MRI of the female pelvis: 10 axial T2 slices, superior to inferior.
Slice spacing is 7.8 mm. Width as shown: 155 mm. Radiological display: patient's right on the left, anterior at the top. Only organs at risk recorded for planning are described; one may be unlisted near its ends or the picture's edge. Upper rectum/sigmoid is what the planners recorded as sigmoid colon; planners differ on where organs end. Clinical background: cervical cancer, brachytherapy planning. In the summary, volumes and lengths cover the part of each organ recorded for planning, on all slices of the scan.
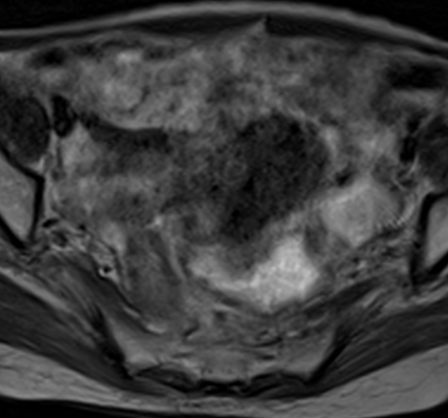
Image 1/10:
This slice includes the upper rectum/sigmoid colon. The upper rectum/sigmoid colon lies to the patient's right of the midline.
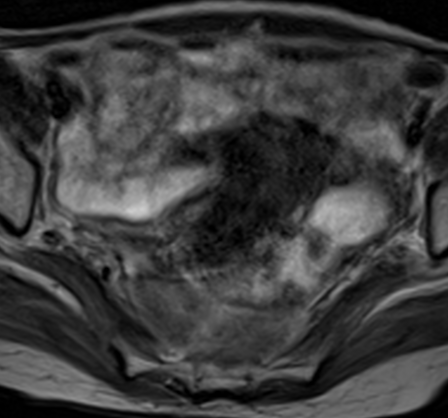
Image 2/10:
Organs at risk on this slice: the upper rectum/sigmoid colon. The upper rectum/sigmoid colon lies across the midline.
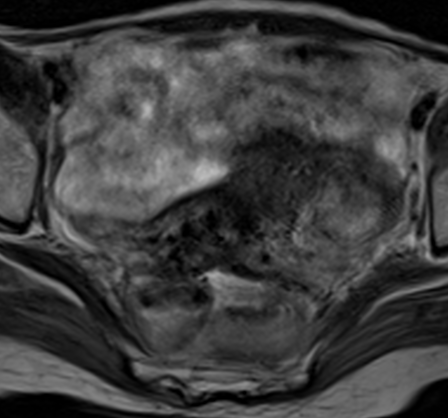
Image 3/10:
This slice includes the upper rectum/sigmoid colon. The upper rectum/sigmoid colon is seen across the midline.
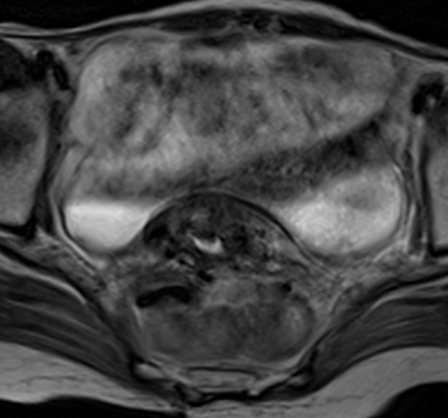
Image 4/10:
Organs at risk on this image: the urinary bladder and the upper rectum/sigmoid colon. The upper rectum/sigmoid colon lies across the midline. The upper rectum/sigmoid colon comes within 9 mm of the urinary bladder.
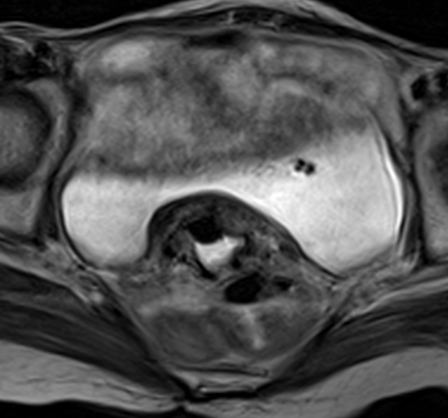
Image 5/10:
Organs at risk on this image: the urinary bladder and the upper rectum/sigmoid colon. The urinary bladder is 122 x 66 mm in width and depth on this image. The upper rectum/sigmoid colon lies across the midline. The upper rectum/sigmoid colon comes within 5 mm of the urinary bladder.
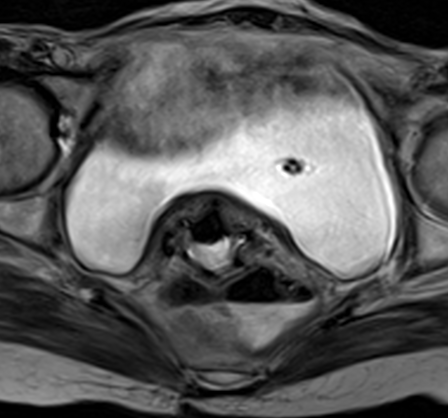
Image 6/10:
Organs at risk on this slice: the urinary bladder and the rectum. The rectum is 52 x 27 mm in width and depth here. A gap of 8 mm separates the urinary bladder from the rectum on this image.
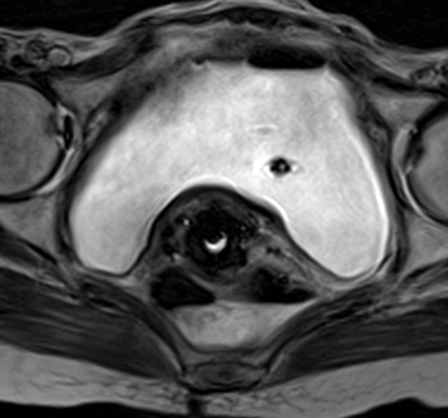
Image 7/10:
Organs at risk on this image: the urinary bladder and the rectum. The urinary bladder and the rectum lie 8 mm apart at their closest.
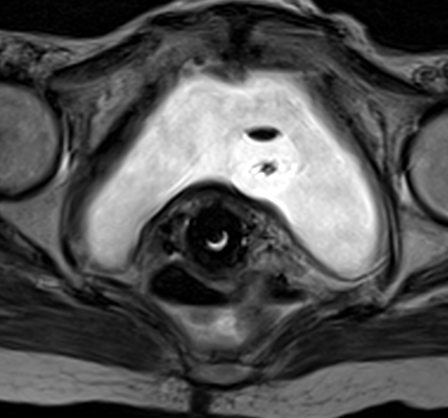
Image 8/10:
This slice includes the urinary bladder and the rectum. The urinary bladder is 111 x 76 mm in width and depth on this image. The urinary bladder and the rectum lie 5 mm apart at their closest.
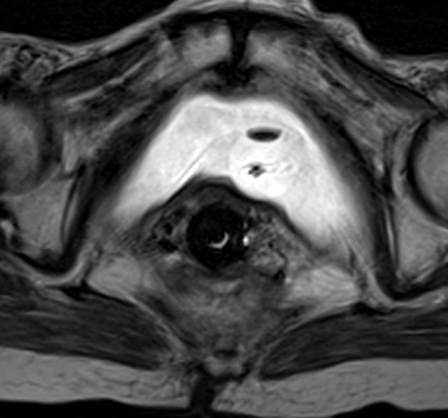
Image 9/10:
Organs at risk on this image: the urinary bladder and the rectum. The urinary bladder is 89 x 64 mm in width and depth on this image. The rectum is 41 x 30 mm in width and depth here.
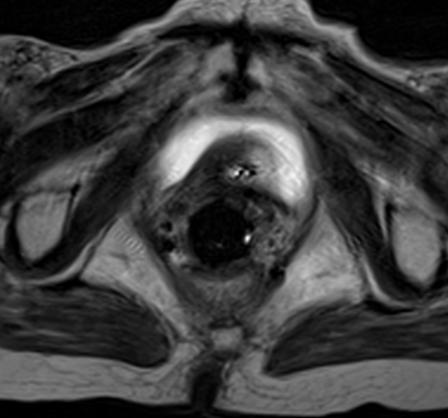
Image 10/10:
Organs at risk on this slice: the urinary bladder and the rectum.
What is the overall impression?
The urinary bladder takes up about 196 mL and is 5.5 cm tall as recorded. Rectum, recorded part: about 36 mL over 3.9 cm. Upper rectum/sigmoid colon, recorded part: about 49 mL over 4.2 cm in height. The rectum is deepest on image 8 (31 mm front to back).